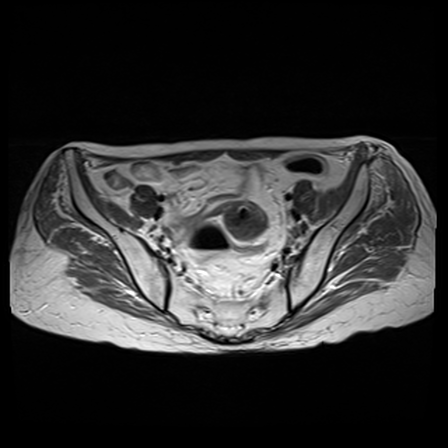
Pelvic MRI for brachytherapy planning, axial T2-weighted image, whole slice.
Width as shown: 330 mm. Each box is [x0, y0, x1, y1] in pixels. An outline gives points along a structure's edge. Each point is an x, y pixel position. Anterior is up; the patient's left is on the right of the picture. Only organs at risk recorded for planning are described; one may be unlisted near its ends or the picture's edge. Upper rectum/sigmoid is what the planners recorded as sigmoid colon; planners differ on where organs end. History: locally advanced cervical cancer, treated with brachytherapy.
The slice passes about 6.5 cm cranial to the center of the femoral heads. The upper rectum/sigmoid colon is seen across the midline.
The upper rectum/sigmoid colon occupies outline 203,221 219,224 237,245 258,247 266,241 269,247 248,272 238,276 216,275 198,265 186,251 188,237.